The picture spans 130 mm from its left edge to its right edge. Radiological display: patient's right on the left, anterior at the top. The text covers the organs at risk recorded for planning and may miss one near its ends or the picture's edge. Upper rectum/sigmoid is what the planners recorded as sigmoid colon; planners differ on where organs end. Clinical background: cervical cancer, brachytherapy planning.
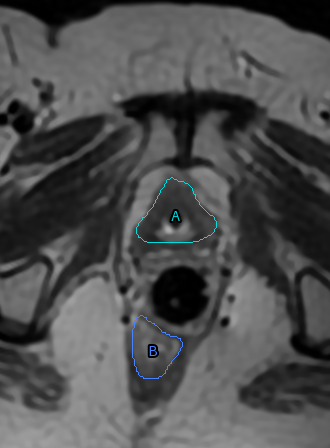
Pelvic MRI, T2-weighted axial section, with some structures outlined and lettered.
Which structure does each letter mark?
A: urinary bladder
B: rectum